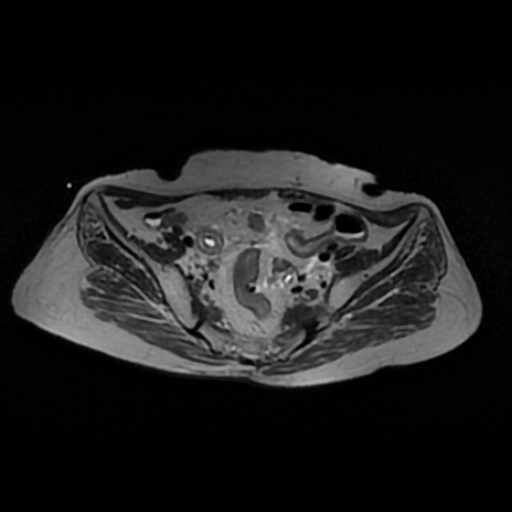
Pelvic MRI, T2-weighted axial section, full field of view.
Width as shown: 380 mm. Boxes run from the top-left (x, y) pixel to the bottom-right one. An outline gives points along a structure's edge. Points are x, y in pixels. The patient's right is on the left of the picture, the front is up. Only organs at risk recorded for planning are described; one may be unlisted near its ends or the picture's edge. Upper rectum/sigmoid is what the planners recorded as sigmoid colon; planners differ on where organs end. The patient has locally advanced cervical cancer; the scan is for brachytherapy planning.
Level: about 5.5 cm above the center of the femoral heads.
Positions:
- Upper rectum/sigmoid colon: outline 248,249 257,249 260,252 255,276 258,280 253,284 253,288 257,294 263,295 270,303 269,312 262,320 258,319 249,307 240,304 234,293 235,269 241,255